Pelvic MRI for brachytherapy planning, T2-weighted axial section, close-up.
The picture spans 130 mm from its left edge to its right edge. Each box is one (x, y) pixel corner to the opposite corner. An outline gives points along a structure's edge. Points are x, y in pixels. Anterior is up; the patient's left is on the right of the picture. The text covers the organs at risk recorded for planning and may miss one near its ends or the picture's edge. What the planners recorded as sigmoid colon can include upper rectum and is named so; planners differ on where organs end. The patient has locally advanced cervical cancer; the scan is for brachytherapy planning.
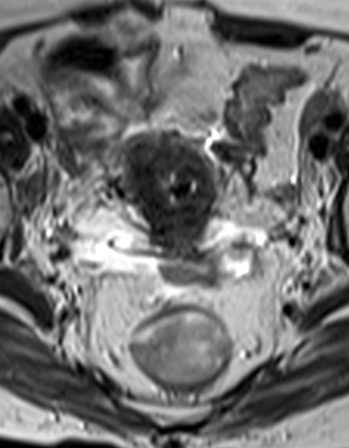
Organs at risk on this slice: the bladder and the rectum.
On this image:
- Bladder: box (186, 106) to (219, 126)
- Rectum: box (127, 307) to (232, 390)